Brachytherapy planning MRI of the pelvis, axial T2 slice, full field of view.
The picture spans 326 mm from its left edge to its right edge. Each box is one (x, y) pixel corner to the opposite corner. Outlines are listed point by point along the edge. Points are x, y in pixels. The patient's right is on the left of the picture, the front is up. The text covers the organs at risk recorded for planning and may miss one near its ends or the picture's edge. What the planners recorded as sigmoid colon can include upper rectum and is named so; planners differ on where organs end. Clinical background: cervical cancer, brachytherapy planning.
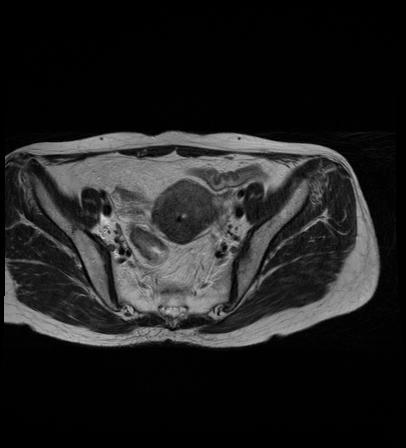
Level: about 5 cm above the center of the femoral heads. Organs at risk on this image: the upper rectum/sigmoid. The upper rectum/sigmoid is seen to the patient's right of the midline.
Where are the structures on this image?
Upper rectum/sigmoid: outline 136,228 149,230 165,244 167,256 160,264 151,262 133,241 132,232.